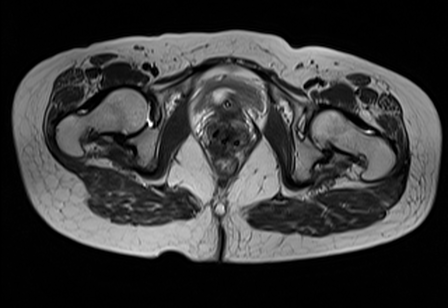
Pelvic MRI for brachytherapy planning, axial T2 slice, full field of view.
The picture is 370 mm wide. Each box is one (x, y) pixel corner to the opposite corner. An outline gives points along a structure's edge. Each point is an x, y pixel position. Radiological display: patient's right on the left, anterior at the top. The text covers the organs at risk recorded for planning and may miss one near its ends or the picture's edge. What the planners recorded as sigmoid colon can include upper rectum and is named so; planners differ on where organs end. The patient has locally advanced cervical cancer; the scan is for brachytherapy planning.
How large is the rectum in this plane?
The rectum measures 20 x 15 mm (width x depth).
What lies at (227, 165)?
Rectum.
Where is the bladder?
Box (193, 83) to (261, 111).
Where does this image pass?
This image is taken about 1 cm below the center of the femoral heads.
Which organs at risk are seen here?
This slice includes the bladder and the rectum.